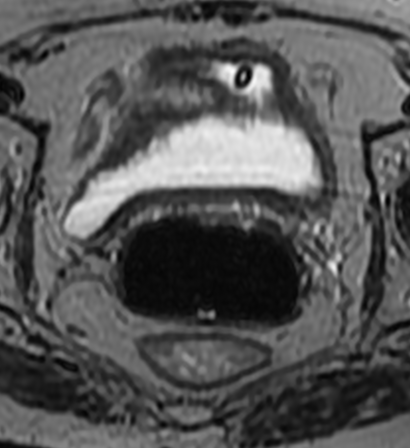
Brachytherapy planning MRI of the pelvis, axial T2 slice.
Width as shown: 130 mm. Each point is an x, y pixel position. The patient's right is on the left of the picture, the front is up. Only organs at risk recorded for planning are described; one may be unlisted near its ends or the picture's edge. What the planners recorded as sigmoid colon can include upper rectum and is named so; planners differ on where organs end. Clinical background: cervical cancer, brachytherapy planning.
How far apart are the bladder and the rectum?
The urinary bladder and the rectum lie 36 mm apart at their closest.
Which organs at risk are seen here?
Organs at risk on this image: the urinary bladder and the rectum.
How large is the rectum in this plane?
The rectum measures 41 x 18 mm (width x depth).
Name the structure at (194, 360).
Rectum.
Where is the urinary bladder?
(176, 137).